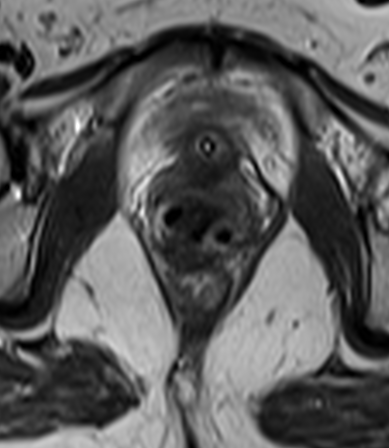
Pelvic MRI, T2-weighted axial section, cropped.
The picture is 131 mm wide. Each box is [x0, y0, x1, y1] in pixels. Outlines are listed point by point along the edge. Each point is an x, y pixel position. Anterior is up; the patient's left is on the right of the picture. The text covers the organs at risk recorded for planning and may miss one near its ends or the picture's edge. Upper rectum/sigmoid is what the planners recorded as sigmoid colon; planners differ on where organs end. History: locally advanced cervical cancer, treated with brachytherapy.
Organs at risk on this slice: the rectum. The rectum is 19 x 14 mm in width and depth here.
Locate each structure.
The rectum lies at box [172, 268, 226, 308].